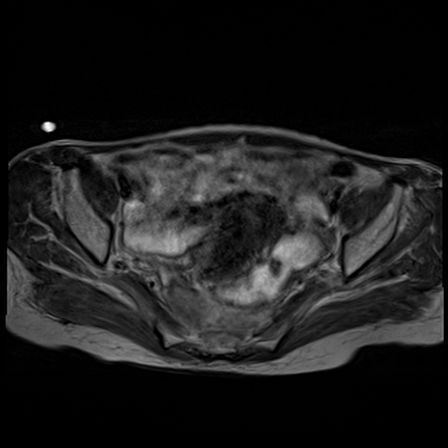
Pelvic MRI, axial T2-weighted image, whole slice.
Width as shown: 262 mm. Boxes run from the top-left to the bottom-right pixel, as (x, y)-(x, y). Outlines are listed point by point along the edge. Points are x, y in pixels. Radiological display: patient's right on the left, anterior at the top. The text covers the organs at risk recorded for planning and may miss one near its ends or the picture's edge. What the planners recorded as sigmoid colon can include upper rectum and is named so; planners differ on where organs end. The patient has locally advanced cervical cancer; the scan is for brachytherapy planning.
Level: about 4.5 cm cranial to the center of the femoral heads. The upper rectum/sigmoid colon lies across the midline.
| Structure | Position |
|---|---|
| upper rectum/sigmoid colon | outline (174, 277) (192, 282) (210, 297) (230, 307) (273, 304) (277, 308) (277, 314) (270, 325) (261, 333) (237, 335) (207, 332) (192, 322) (178, 305) (170, 289) (170, 282) |